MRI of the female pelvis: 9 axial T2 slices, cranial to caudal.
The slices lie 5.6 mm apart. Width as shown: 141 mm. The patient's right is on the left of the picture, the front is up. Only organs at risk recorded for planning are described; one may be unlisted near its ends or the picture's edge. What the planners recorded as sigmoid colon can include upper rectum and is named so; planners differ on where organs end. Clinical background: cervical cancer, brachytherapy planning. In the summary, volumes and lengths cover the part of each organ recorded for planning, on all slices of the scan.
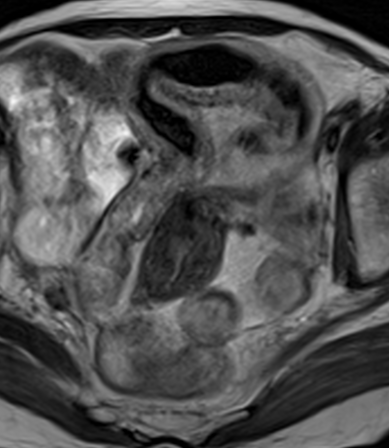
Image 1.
This slice includes the bladder.
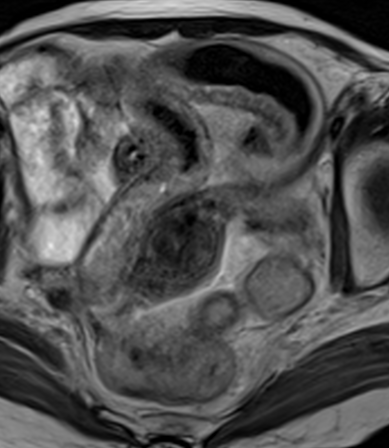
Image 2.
This slice includes the bladder and the upper rectum/sigmoid colon. The bladder measures 11 x 16 mm (width x depth). The upper rectum/sigmoid colon appears as two separate parts on this slice.
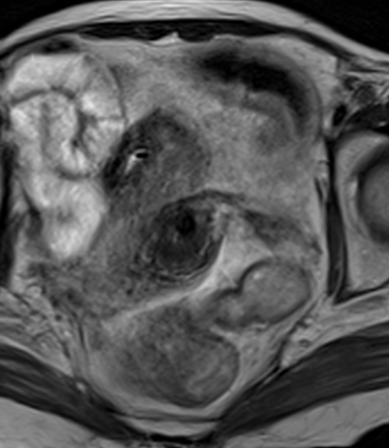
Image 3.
Organs at risk on this slice: the bladder and the upper rectum/sigmoid colon. The bladder is 17 x 25 mm in width and depth on this image. The upper rectum/sigmoid colon is seen across the midline.
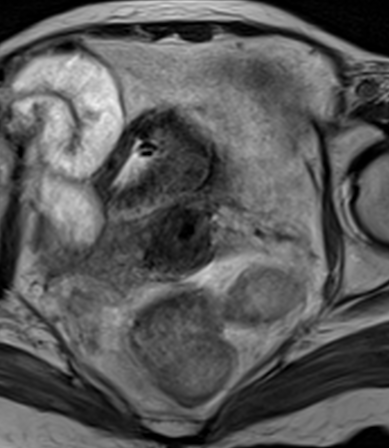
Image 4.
This slice includes the bladder and the upper rectum/sigmoid colon. The upper rectum/sigmoid colon is seen across the midline.
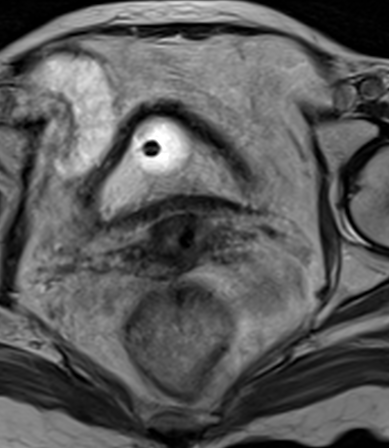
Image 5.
This slice includes the bladder and the rectum. The rectum measures 39 x 44 mm (width x depth).
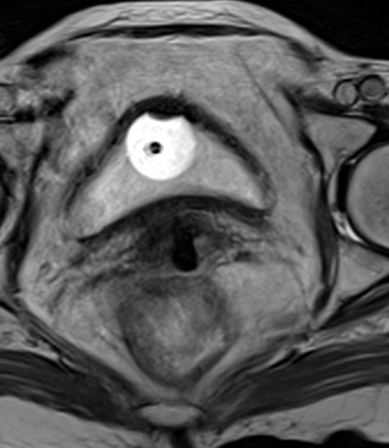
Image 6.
This slice includes the bladder and the rectum.
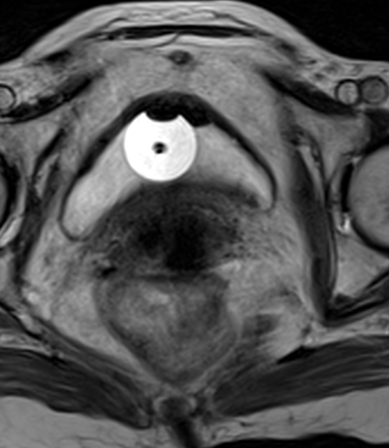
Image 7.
Organs at risk on this slice: the bladder and the rectum. The rectum measures 45 x 36 mm (width x depth). A gap of 22 mm separates the bladder from the rectum on this image.
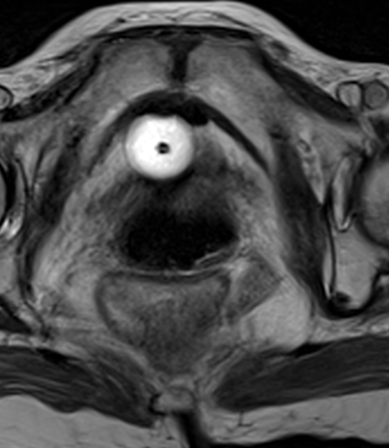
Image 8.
Organs at risk on this image: the bladder and the rectum. The rectum is 45 x 26 mm in width and depth here. The bladder and the rectum lie 23 mm apart at their closest.
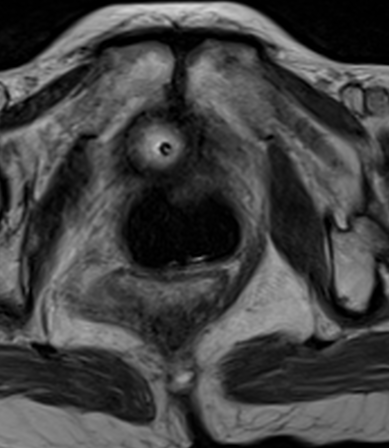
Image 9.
Organs at risk on this image: the bladder.
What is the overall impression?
- Bladder, as recorded: about 56 mL, 5.0 cm tall.
- The recorded part of the rectum is 2.5 cm tall, about 28 mL.
- The recorded part of the upper rectum/sigmoid colon is 1.7 cm tall, about 32 mL.
- The rectum is deepest on image 5 (44 mm front to back).